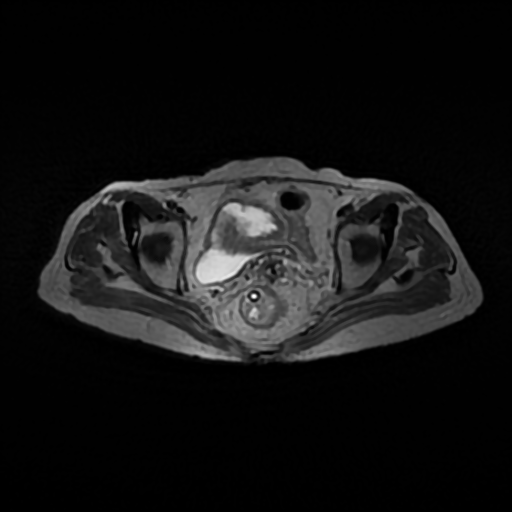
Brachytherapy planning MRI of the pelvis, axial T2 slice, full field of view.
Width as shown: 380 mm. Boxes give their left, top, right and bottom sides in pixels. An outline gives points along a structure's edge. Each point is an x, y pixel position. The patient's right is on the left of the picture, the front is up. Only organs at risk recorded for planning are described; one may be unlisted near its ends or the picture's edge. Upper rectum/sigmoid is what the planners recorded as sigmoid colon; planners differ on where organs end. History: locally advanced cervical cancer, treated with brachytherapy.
The slice passes about 1.5 cm above the center of the femoral heads. The urinary bladder measures 80 x 64 mm (width x depth).
[{"name": "urinary bladder", "at": "box left=192, top=199, right=299, bottom=284"}, {"name": "rectum", "at": "box left=240, top=286, right=287, bottom=328"}]